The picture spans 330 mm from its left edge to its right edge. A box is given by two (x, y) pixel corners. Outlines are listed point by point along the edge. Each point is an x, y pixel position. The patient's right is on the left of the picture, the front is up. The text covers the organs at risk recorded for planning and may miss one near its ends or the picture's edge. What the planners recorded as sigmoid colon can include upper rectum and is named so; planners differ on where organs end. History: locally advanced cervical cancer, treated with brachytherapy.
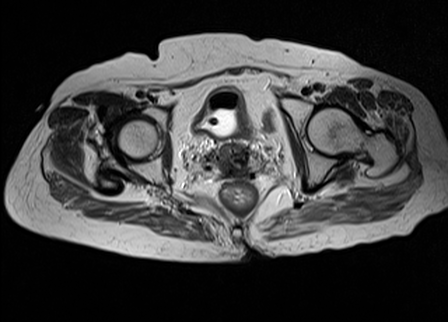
Pelvic MRI, axial T2-weighted image, whole slice.
This image is taken about 0.5 cm below the center of the femoral heads. The urinary bladder and the rectum lie 34 mm apart at their closest.
The urinary bladder occupies outline (227, 86) (237, 87) (244, 94) (252, 122) (251, 132) (247, 136) (214, 136) (193, 129) (191, 125) (206, 97) (214, 88).
The rectum occupies outline (227, 182) (249, 182) (255, 189) (255, 199) (242, 216) (233, 213) (221, 200) (221, 188).
The right femoral head occupies outline (132, 119) (146, 121) (154, 133) (150, 149) (140, 156) (128, 156) (118, 146) (119, 132).